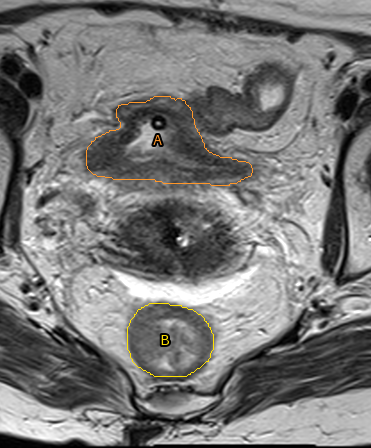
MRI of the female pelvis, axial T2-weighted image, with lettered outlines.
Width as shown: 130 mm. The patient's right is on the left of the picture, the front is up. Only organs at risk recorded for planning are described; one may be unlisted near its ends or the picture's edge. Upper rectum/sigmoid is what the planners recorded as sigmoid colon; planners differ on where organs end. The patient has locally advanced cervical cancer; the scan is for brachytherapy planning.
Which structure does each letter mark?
A: urinary bladder
B: rectum
A gap of 42 mm separates the urinary bladder from the rectum on this image.